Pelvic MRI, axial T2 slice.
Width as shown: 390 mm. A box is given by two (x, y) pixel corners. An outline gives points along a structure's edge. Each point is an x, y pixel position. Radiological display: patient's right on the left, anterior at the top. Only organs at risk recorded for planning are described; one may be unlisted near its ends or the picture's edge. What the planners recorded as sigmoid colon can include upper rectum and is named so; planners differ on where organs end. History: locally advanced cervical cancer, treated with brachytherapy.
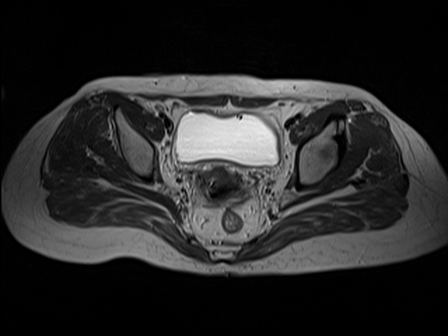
This image is taken about 3 cm above the center of the femoral heads.
The bladder is seen at outline (192, 109) (216, 109) (228, 114) (254, 112) (261, 115) (280, 136) (280, 161) (268, 167) (244, 167) (223, 160) (175, 161) (171, 154) (172, 136) (179, 118).
The rectum occupies outline (228, 209) (231, 209) (241, 220) (240, 228) (237, 231) (231, 233) (228, 233) (221, 226) (223, 221) (221, 216).